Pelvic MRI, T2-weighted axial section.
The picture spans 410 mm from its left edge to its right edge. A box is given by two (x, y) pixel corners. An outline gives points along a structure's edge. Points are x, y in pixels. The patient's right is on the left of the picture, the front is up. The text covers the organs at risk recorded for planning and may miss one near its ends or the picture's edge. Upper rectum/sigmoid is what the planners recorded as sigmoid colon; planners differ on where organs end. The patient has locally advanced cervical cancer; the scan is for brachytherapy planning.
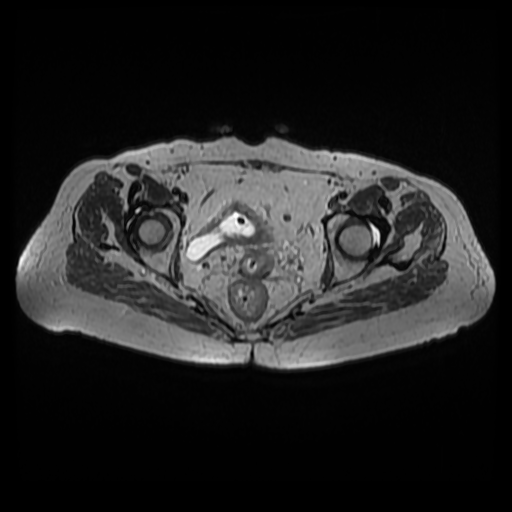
This image is taken about 1.5 cm cranial to the center of the femoral heads. The bladder measures 70 x 49 mm (width x depth).
The bladder is seen at box (185, 201)-(272, 261).
Rectum: box (227, 279)-(268, 322).
The right femoral head occupies box (140, 218)-(163, 243).
The left femoral head lies at box (338, 224)-(370, 256).